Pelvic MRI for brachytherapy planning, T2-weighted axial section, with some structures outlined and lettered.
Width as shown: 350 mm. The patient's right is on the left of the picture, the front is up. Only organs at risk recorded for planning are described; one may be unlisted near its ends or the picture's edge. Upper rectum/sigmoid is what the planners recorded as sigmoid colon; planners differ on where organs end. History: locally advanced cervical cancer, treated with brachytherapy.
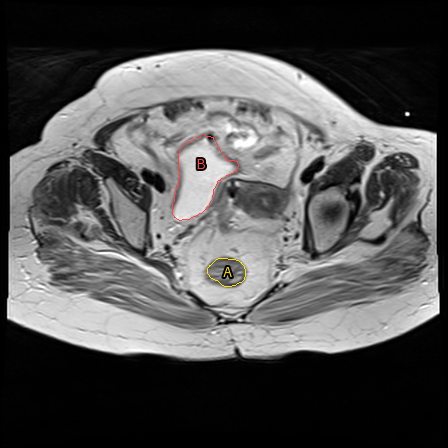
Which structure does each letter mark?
A: rectum
B: urinary bladder
This image is taken about 2 cm cranial to the center of the femoral heads. The urinary bladder measures 5.3 x 6.8 cm (width x depth). The rectum measures 3.1 x 2.3 cm (width x depth).